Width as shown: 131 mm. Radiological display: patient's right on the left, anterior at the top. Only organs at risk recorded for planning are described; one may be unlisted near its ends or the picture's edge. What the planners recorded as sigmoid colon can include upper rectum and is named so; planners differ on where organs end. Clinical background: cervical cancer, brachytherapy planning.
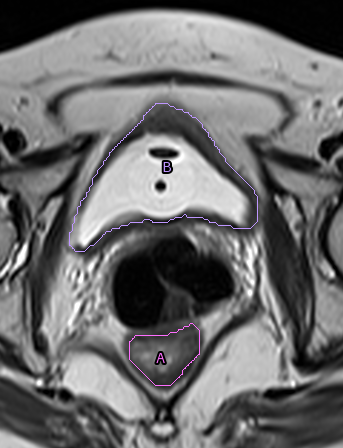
Brachytherapy planning MRI of the pelvis, axial T2 slice, with some structures outlined and lettered.
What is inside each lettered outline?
A: rectum
B: urinary bladder
The rectum is 27 x 24 mm in width and depth here.